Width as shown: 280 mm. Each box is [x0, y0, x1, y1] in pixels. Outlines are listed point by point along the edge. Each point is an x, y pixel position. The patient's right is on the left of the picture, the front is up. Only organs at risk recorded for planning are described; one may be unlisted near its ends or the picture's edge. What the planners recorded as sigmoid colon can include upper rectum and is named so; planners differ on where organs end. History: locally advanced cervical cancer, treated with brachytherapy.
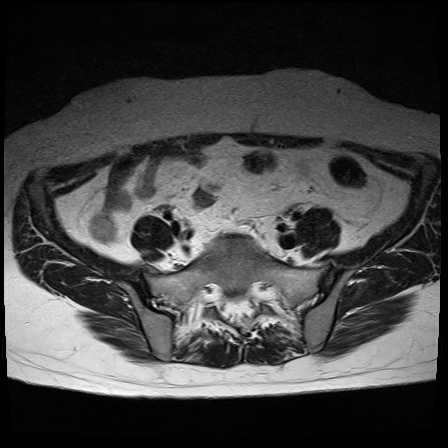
Pelvic MRI, axial T2-weighted image, whole slice.
This image is taken about 9.5 cm above the center of the femoral heads. Organs at risk on this slice: the upper rectum/sigmoid colon. The upper rectum/sigmoid colon is seen to the patient's right of the midline.
[{"name": "upper rectum/sigmoid colon", "at": "box [192, 180, 220, 207]"}]